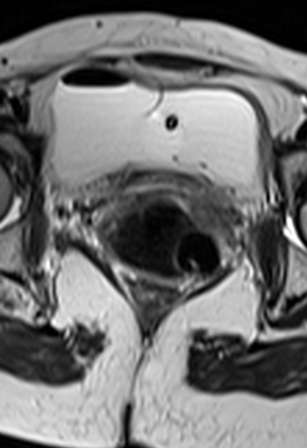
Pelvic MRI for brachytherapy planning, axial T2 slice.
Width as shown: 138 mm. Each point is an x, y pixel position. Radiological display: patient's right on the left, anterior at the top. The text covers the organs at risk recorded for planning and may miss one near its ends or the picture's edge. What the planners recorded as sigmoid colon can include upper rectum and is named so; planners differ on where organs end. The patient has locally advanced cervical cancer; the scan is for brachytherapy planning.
Organs at risk on this slice: the bladder and the rectum. The rectum is 2.1 x 1.9 cm in width and depth here.
The bladder is seen at (104, 120).
The rectum lies at (154, 301).